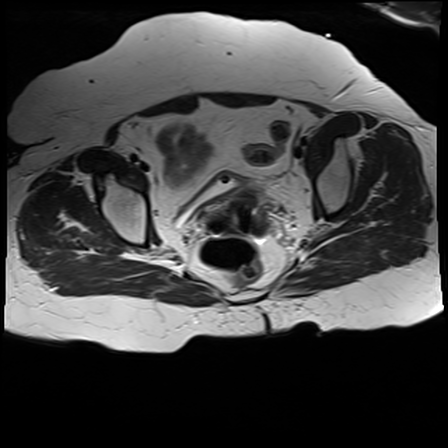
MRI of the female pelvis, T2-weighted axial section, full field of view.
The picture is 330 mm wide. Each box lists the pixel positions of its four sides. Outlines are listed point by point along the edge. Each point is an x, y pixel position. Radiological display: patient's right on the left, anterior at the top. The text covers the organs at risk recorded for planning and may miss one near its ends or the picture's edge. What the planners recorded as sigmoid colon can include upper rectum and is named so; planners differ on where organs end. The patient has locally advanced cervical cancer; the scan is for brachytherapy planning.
The slice passes about 3 cm cranial to the center of the femoral heads. Organs at risk on this slice: the bladder and the rectum. The rectum measures 5.2 x 4.0 cm (width x depth).
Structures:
- Bladder: outline (221, 171) (234, 171) (241, 175) (248, 177) (249, 181) (244, 186) (228, 191) (223, 195) (203, 203) (189, 217) (185, 224) (179, 227) (174, 226) (172, 221) (178, 216) (179, 207) (195, 195) (205, 184)
- Rectum: box left=193, top=237, right=262, bottom=290